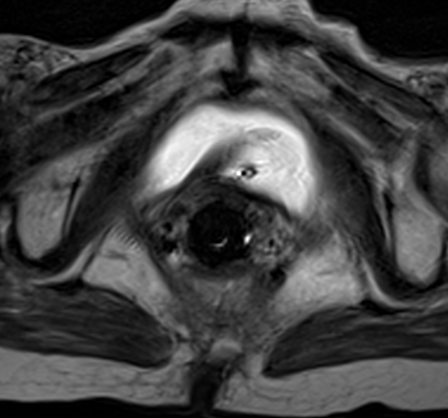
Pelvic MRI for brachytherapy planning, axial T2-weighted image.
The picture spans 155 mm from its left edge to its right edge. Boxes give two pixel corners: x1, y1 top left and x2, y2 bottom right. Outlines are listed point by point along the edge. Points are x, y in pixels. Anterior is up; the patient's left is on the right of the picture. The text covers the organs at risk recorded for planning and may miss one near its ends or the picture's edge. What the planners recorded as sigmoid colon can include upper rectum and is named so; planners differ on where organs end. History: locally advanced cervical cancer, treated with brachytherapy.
Organs at risk on this image: the urinary bladder and the rectum. The urinary bladder measures 6.7 x 4.2 cm (width x depth). The rectum measures 3.5 x 1.8 cm (width x depth).
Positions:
- Urinary bladder: box x1=128 y1=99 x2=321 y2=219
- Rectum: box x1=175 y1=263 x2=276 y2=314